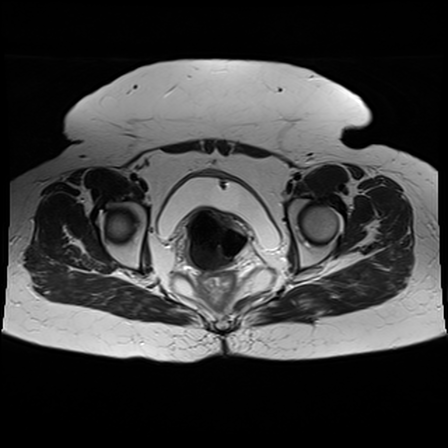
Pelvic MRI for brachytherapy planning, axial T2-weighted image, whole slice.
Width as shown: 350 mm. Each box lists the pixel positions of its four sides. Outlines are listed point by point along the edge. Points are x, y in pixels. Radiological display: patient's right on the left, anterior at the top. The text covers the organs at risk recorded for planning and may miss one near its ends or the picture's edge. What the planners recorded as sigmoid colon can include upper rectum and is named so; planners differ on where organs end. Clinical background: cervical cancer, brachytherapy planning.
This image is taken about 1.5 cm cranial to the center of the femoral heads. The bladder is 98 x 63 mm in width and depth on this image. The rectum measures 31 x 32 mm (width x depth). A gap of 30 mm separates the bladder from the rectum on this image.
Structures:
- Bladder: outline (207, 168) (233, 174) (255, 191) (279, 227) (279, 244) (265, 248) (251, 226) (238, 214) (210, 206) (199, 206) (191, 212) (165, 240) (157, 237) (158, 213) (168, 193) (192, 171)
- Rectum: box left=197, top=270, right=236, bottom=310
- Right femoral head: box left=108, top=211, right=129, bottom=240
- Left femoral head: box left=305, top=207, right=335, bottom=241